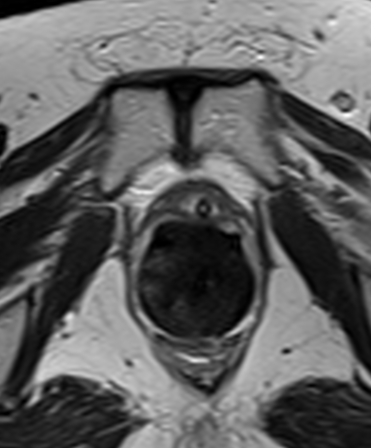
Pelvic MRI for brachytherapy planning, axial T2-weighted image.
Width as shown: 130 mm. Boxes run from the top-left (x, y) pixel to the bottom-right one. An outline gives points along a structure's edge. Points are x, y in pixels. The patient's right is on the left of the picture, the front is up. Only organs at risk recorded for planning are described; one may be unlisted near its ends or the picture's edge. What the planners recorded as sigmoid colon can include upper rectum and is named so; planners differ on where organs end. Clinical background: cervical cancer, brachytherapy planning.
The rectum measures 3.1 x 1.8 cm (width x depth).
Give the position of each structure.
Rectum: outline 160,335 164,335 170,345 185,345 189,348 210,348 235,338 239,338 242,345 223,373 214,382 207,382 192,367 170,354 160,345 157,338.